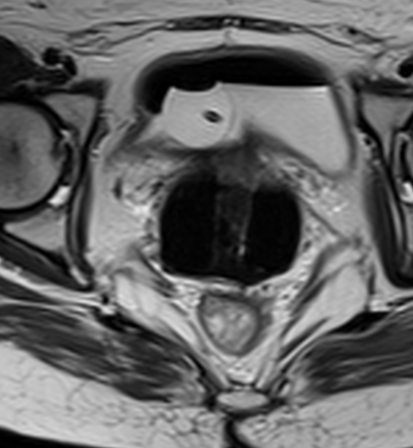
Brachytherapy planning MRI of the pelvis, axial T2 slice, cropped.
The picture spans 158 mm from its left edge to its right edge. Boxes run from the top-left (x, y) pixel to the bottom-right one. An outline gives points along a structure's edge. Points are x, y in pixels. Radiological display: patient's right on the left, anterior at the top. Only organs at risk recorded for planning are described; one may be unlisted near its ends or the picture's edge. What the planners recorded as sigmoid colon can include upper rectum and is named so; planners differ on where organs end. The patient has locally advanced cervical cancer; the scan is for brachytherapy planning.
The rectum is 23 x 24 mm in width and depth here.
On this image:
- Urinary bladder: box (103, 44) to (355, 171)
- Rectum: box (200, 292) to (260, 355)